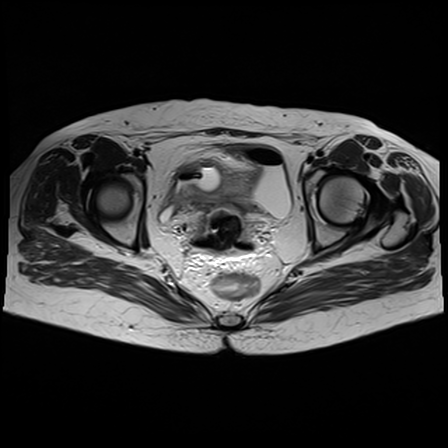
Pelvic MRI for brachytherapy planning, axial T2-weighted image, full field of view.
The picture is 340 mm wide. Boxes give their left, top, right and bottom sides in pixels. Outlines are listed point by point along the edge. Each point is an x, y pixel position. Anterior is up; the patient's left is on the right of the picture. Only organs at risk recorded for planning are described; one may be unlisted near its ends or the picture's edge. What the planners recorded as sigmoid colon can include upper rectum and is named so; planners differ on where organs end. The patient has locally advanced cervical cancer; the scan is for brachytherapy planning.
Level: about 0.5 cm cranial to the center of the femoral heads. Organs at risk on this image: the urinary bladder, the rectum and both femoral heads. The urinary bladder is 10.3 x 6.3 cm in width and depth on this image. The rectum measures 3.8 x 2.3 cm (width x depth). A gap of 44 mm separates the urinary bladder from the rectum on this image.
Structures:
- Urinary bladder: box left=157, top=141, right=292, bottom=223
- Rectum: box left=210, top=269, right=259, bottom=299
- Right femoral head: box left=98, top=185, right=129, bottom=215
- Left femoral head: box left=318, top=175, right=363, bottom=220